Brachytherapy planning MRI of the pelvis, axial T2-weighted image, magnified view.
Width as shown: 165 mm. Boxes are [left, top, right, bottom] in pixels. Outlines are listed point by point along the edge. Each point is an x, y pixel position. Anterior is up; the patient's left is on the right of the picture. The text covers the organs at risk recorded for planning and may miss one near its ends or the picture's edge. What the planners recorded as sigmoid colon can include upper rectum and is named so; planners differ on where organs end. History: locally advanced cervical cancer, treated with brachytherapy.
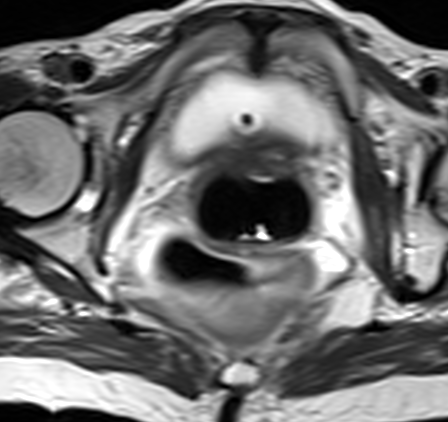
The bladder measures 57 x 39 mm (width x depth). The rectum measures 61 x 41 mm (width x depth). The bladder and the rectum lie 23 mm apart at their closest.
[{"name": "bladder", "at": "box [168, 64, 320, 170]"}, {"name": "rectum", "at": "box [148, 229, 312, 340]"}]